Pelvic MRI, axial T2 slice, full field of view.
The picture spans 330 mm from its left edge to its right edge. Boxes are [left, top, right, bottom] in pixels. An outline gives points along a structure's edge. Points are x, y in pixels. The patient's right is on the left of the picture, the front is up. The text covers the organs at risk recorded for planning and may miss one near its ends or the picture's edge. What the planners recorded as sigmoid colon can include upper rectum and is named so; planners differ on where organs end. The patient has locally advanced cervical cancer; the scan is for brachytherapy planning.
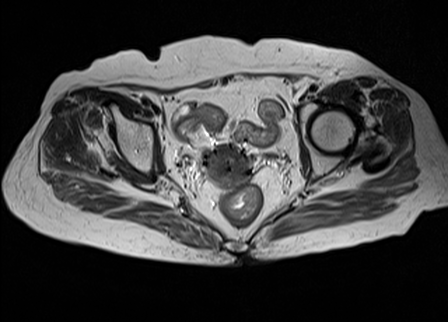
This image is taken about 1 cm above the center of the femoral heads. Organs at risk on this slice: the urinary bladder, the rectum and the left femoral head. The urinary bladder measures 10 x 10 mm (width x depth). The urinary bladder and the rectum lie 52 mm apart at their closest.
Urinary bladder: box [181, 122, 194, 135].
The rectum is seen at box [220, 185, 262, 227].
The left femoral head lies at box [312, 112, 352, 150].